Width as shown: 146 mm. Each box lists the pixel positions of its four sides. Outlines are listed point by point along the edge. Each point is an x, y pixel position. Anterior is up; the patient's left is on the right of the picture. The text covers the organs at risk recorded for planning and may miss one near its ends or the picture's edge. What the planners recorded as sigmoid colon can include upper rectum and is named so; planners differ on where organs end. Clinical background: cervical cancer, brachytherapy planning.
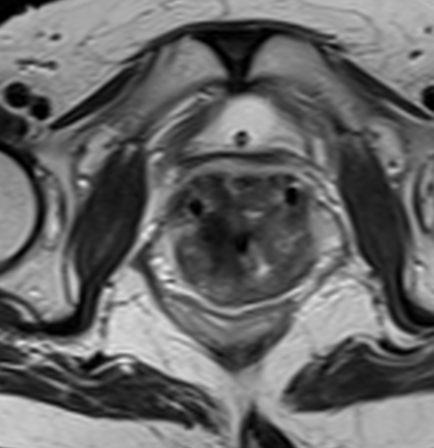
Pelvic MRI for brachytherapy planning, T2-weighted axial section.
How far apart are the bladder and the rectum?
A gap of 45 mm separates the urinary bladder from the rectum on this image.
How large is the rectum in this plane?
The rectum is 4.3 x 1.6 cm in width and depth here.
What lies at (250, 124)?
Urinary bladder.
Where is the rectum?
Outline (170, 296) (182, 302) (195, 302) (201, 308) (213, 311) (222, 317) (250, 317) (271, 305) (281, 305) (284, 302) (290, 302) (293, 308) (281, 324) (271, 327) (250, 342) (219, 342) (198, 330) (182, 314) (179, 314) (167, 302).
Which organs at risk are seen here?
This slice includes the urinary bladder and the rectum.